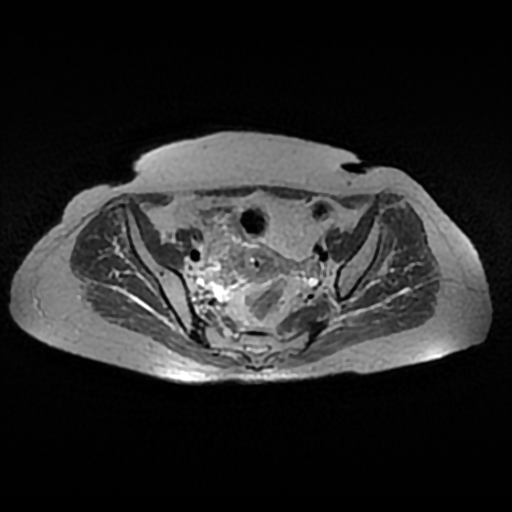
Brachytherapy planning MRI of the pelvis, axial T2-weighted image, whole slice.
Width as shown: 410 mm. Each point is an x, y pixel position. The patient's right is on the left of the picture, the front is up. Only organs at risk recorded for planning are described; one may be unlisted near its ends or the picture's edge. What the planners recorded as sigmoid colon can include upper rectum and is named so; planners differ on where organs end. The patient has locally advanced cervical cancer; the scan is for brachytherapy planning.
The slice passes about 5 cm above the center of the femoral heads. The upper rectum/sigmoid is seen across the midline.
The upper rectum/sigmoid is seen at (259, 303).